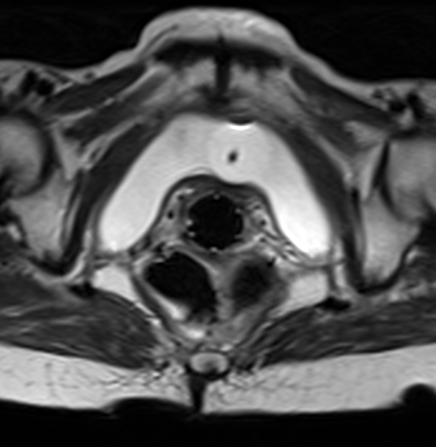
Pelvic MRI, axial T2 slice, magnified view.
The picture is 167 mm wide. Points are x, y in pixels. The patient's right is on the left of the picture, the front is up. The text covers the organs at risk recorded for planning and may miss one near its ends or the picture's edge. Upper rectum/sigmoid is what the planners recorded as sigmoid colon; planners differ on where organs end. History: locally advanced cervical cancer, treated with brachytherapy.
A gap of 3 mm separates the bladder from the rectum on this image.
The bladder lies at (220, 137).
The rectum lies at (218, 301).